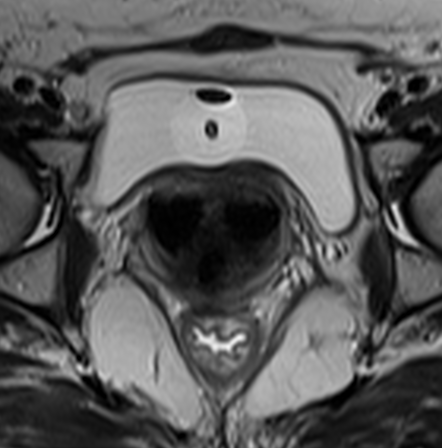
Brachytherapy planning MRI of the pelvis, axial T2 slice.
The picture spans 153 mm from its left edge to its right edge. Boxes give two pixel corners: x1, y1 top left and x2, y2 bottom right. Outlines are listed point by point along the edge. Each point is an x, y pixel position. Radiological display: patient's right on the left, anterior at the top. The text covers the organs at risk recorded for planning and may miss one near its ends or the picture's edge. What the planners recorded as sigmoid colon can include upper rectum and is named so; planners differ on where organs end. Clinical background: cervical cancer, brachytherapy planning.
Organs at risk on this slice: the bladder and the rectum. The bladder measures 9.6 x 5.6 cm (width x depth). A gap of 40 mm separates the bladder from the rectum on this image.
The bladder occupies box x1=82 y1=76 x2=359 y2=236.
The rectum lies at box x1=180 y1=310 x2=258 y2=378.